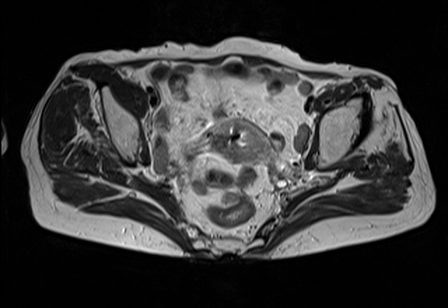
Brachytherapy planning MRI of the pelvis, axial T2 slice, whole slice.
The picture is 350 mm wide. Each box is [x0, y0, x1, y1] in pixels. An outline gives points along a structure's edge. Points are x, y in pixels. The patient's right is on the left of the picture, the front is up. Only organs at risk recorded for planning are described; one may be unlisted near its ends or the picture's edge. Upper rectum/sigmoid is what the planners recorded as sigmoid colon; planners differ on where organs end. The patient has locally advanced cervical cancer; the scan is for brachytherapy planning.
Level: about 3 cm above the center of the femoral heads. Organs at risk on this slice: the upper rectum/sigmoid colon. The upper rectum/sigmoid colon lies across the midline.
Upper rectum/sigmoid colon: box [193, 165, 255, 226].